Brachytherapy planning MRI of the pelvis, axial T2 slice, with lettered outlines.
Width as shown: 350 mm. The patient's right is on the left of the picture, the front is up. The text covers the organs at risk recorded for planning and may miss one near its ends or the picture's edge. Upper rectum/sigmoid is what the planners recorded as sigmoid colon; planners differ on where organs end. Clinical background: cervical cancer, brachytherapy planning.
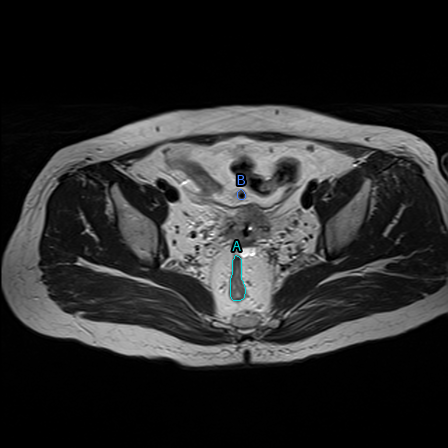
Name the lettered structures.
A: upper rectum/sigmoid colon
B: urinary bladder
The slice passes about 4 cm above the center of the femoral heads.